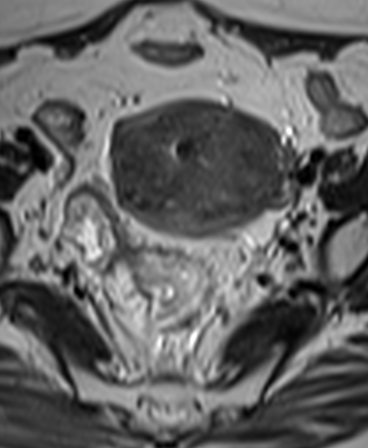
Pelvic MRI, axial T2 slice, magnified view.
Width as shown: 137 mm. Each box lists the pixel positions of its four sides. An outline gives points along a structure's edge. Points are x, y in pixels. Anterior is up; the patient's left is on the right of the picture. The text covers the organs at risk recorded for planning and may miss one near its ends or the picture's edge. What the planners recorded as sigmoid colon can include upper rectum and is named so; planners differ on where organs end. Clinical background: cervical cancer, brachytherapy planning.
This slice includes the upper rectum/sigmoid. The upper rectum/sigmoid is seen across the midline.
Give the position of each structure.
Upper rectum/sigmoid: outline (93, 181) (103, 188) (132, 244) (192, 255) (209, 265) (206, 290) (170, 325) (160, 325) (153, 318) (146, 294) (128, 265) (89, 269) (79, 251) (68, 244) (65, 234) (68, 199) (75, 188) (86, 188).